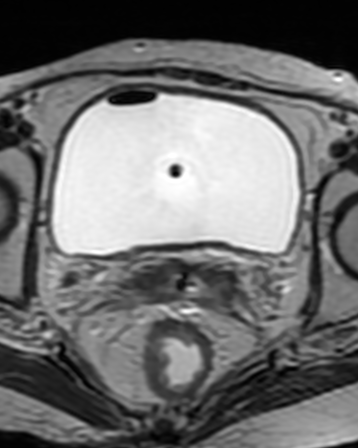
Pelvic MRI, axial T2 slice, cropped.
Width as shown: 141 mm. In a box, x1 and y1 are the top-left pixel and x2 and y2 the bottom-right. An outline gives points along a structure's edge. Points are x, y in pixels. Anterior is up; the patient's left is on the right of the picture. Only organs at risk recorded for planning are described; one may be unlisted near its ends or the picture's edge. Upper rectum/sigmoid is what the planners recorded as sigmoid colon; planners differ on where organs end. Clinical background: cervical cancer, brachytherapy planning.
The rectum measures 2.6 x 3.2 cm (width x depth). A gap of 27 mm separates the urinary bladder from the rectum on this image.
Urinary bladder: outline 118,83 226,91 273,110 290,131 303,169 295,233 287,247 255,254 204,244 134,250 118,258 61,255 50,236 56,147 75,112.
The rectum occupies outline 171,319 195,324 212,344 207,375 183,398 160,395 147,376 148,336 156,324.